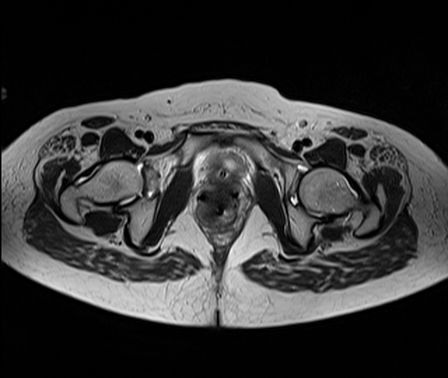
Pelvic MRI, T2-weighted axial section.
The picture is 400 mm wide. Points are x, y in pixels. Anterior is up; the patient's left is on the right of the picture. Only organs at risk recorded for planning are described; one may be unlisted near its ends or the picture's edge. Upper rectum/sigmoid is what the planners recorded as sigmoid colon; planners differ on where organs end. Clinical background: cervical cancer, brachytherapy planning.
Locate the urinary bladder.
(233, 163).
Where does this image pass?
Level: about 1 cm caudal to the center of the femoral heads.
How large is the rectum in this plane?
The rectum measures 24 x 15 mm (width x depth).
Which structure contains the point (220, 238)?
Rectum.
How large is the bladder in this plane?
The urinary bladder measures 39 x 22 mm (width x depth).